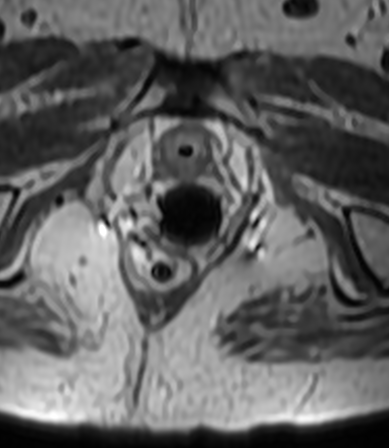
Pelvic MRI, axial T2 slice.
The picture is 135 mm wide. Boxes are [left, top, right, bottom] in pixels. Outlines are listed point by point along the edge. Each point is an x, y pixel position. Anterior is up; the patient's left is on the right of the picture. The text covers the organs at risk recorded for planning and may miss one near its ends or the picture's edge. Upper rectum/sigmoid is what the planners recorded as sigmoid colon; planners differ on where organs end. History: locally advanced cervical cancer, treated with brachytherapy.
This slice includes the rectum. The rectum is 26 x 27 mm in width and depth here.
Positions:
- Rectum: outline 125,215 132,217 155,244 190,259 192,277 184,288 171,292 148,292 132,284 119,248 119,221